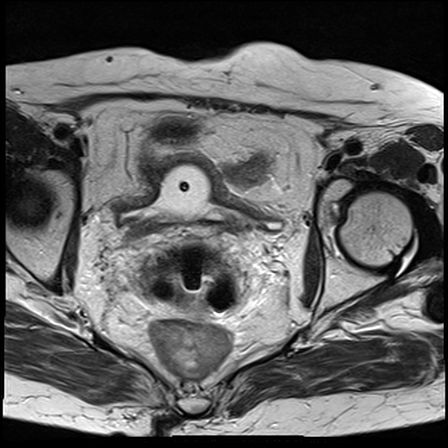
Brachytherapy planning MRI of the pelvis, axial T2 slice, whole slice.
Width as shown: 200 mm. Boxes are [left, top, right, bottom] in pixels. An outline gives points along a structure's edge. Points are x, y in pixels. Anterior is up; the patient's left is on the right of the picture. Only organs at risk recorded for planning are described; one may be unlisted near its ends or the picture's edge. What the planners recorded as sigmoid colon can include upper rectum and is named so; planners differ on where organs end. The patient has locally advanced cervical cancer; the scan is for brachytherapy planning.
The slice passes about 0.5 cm above the center of the femoral heads. The rectum is 3.9 x 2.8 cm in width and depth here.
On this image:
- Urinary bladder: outline 156,116 188,116 200,121 203,125 198,140 200,154 220,170 245,205 279,219 280,227 178,224 153,230 135,244 125,245 125,227 114,221 111,207 122,199 143,192 139,157
- Rectum: outline 157,319 221,325 234,335 235,347 214,375 206,380 185,378 167,367 150,340 150,328
- Left femoral head: outline 373,193 399,199 410,217 405,244 382,265 361,263 347,255 342,245 342,226 352,203 360,196